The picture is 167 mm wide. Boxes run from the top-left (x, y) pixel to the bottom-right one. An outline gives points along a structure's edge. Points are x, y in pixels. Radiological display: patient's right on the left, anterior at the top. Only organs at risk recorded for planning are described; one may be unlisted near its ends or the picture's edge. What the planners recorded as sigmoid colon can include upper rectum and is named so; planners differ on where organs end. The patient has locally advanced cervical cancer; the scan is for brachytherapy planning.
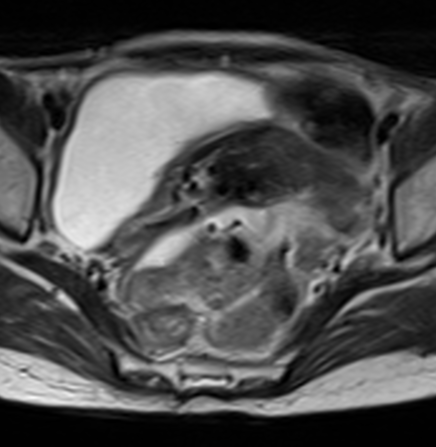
Pelvic MRI, axial T2-weighted image, magnified view.
This slice includes the urinary bladder and the rectum. The urinary bladder measures 8.7 x 7.0 cm (width x depth). The rectum measures 6.5 x 4.4 cm (width x depth).
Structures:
- Urinary bladder: box (50, 68) to (277, 249)
- Rectum: box (131, 237) to (299, 350)